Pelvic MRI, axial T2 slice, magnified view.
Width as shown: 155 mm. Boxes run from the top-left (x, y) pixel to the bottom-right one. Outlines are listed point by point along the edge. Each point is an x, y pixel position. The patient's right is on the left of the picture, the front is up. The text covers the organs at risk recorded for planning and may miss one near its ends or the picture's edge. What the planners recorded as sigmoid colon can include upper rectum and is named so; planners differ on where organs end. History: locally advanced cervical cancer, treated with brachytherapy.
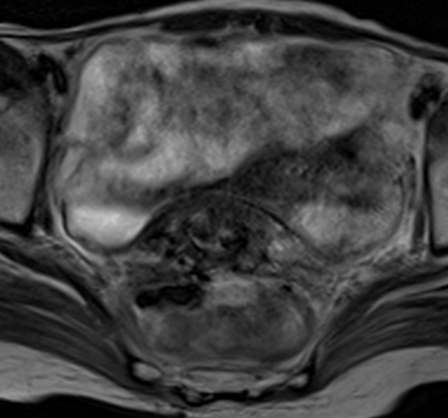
Organs at risk on this slice: the bladder and the upper rectum/sigmoid colon. The upper rectum/sigmoid colon lies across the midline.
Structures:
- Bladder: outline 202,188 251,188 287,207 318,202 365,214 377,211 398,188 408,197 382,244 363,242 346,256 325,256 285,218 233,192 176,199 126,249 88,247 65,225 69,204 107,192 140,199
- Upper rectum/sigmoid colon: box (130, 284) to (311, 359)